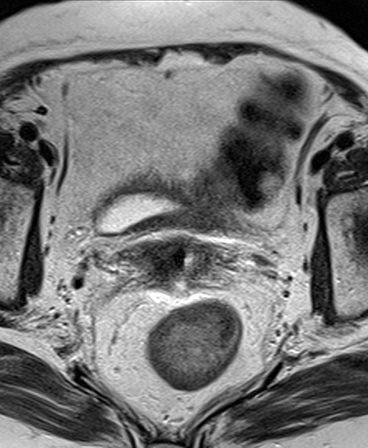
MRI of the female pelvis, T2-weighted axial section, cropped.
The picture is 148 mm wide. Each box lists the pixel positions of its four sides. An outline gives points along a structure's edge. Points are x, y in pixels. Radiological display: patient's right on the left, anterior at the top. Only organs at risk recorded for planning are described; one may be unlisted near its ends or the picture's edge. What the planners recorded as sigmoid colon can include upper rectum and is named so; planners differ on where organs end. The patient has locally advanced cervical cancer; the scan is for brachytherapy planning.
The bladder measures 5.4 x 2.4 cm (width x depth).
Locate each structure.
The bladder occupies outline (148, 174) (187, 192) (204, 179) (212, 181) (226, 210) (224, 227) (218, 232) (204, 232) (171, 224) (148, 224) (120, 233) (97, 230) (92, 221) (94, 212).
The rectum occupies outline (209, 299) (226, 300) (240, 314) (235, 355) (201, 389) (178, 389) (153, 370) (150, 335) (178, 305).